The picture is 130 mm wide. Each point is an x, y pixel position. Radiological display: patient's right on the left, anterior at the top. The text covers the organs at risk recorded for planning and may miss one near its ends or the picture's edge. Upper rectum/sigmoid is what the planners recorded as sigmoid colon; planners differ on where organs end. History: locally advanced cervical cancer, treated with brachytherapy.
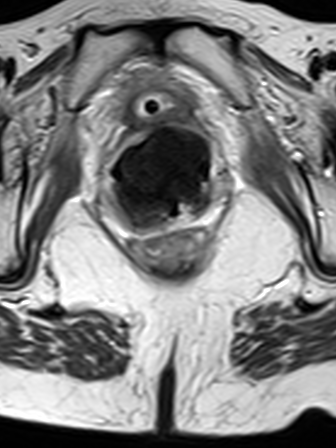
Pelvic MRI, axial T2 slice, cropped.
Organs at risk on this slice: the bladder and the rectum. The bladder measures 2.8 x 1.7 cm (width x depth).
The bladder is seen at (154, 100).
The rectum is seen at (171, 253).